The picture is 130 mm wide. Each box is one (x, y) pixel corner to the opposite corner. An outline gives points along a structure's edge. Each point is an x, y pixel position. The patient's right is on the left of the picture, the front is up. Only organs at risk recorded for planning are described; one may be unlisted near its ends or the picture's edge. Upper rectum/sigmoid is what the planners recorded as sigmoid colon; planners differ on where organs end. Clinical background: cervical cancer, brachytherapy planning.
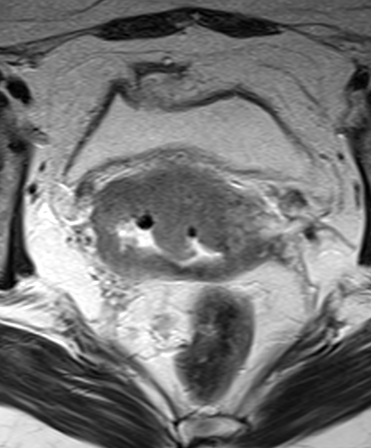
Pelvic MRI for brachytherapy planning, axial T2-weighted image, cropped.
The bladder measures 8.9 x 3.8 cm (width x depth). The rectum is 2.7 x 4.2 cm in width and depth here. The bladder and the rectum lie 41 mm apart at their closest.
[{"name": "bladder", "at": "outline 115,79 161,104 231,88 258,95 313,156 315,172 283,177 234,168 197,147 170,147 99,165 68,184 63,172"}, {"name": "rectum", "at": "outline 209,286 226,286 245,297 251,310 251,345 222,399 204,404 184,395 175,361 192,338 195,302"}]